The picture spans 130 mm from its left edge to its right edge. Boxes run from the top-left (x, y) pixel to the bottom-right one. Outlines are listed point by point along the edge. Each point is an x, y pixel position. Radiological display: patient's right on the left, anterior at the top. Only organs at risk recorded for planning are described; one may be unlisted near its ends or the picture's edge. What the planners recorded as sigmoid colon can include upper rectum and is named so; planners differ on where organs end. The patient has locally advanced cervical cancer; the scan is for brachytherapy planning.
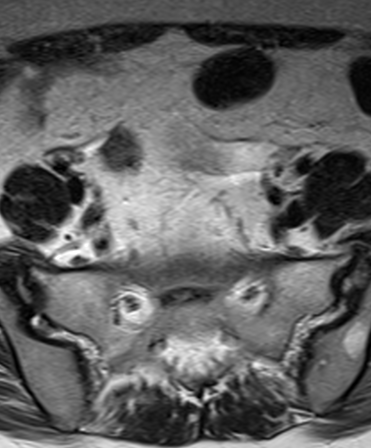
Pelvic MRI, T2-weighted axial section.
This slice includes the upper rectum/sigmoid colon. The upper rectum/sigmoid colon is seen to the patient's right of the midline.
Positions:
- Upper rectum/sigmoid colon: outline 122,125 147,152 147,163 134,181 111,179 102,168 102,145